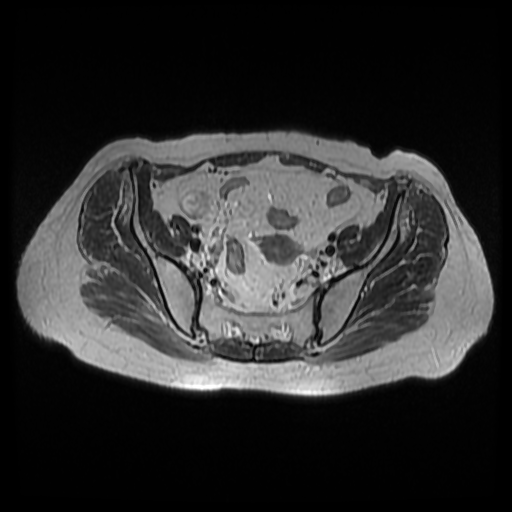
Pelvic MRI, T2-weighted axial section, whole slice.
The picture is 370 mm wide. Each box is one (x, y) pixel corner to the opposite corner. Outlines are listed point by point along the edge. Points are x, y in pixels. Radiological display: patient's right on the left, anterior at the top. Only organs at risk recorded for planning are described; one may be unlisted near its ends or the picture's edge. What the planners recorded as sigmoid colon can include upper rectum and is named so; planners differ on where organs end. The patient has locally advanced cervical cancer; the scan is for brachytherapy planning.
This image is taken about 6 cm cranial to the center of the femoral heads. The upper rectum/sigmoid is seen to the patient's right of the midline.
[{"name": "upper rectum/sigmoid", "at": "outline 229,239 237,240 241,244 243,249 244,270 240,274 233,273 228,266 226,256 226,242"}]